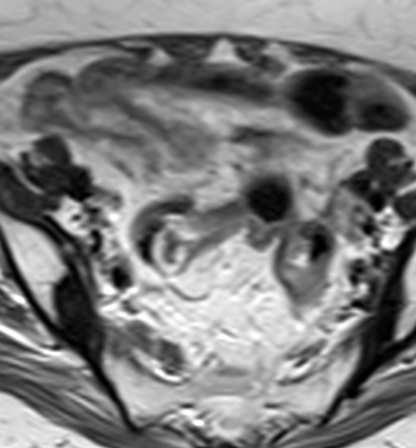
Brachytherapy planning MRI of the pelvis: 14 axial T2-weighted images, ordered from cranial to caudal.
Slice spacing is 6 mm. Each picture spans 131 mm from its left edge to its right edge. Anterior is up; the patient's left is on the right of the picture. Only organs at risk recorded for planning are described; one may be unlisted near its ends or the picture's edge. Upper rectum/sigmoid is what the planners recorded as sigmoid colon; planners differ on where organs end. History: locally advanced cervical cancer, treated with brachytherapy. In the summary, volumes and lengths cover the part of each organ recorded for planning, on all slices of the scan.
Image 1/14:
Organs at risk on this slice: the upper rectum/sigmoid colon. The upper rectum/sigmoid colon lies across the midline.
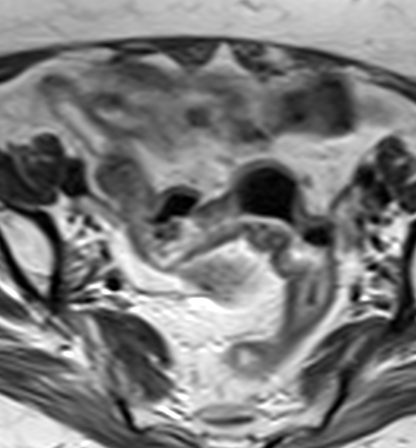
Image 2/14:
Organs at risk on this slice: the upper rectum/sigmoid colon. The upper rectum/sigmoid colon lies across the midline.
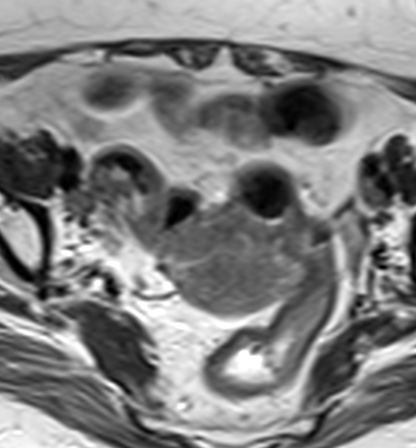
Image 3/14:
Organs at risk on this slice: the upper rectum/sigmoid colon.
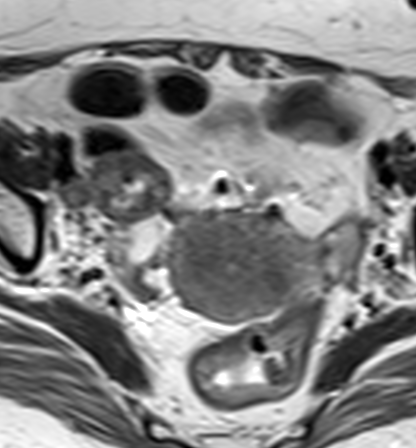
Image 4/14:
This slice includes the upper rectum/sigmoid colon. The upper rectum/sigmoid colon lies across the midline.
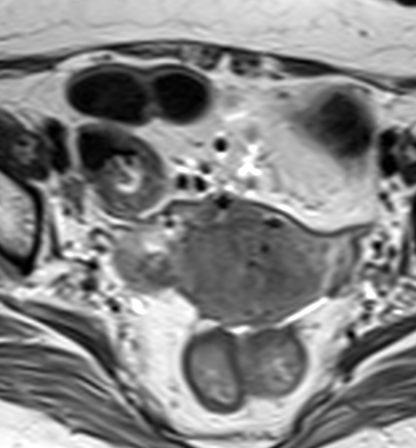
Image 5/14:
Organs at risk on this slice: the rectum.
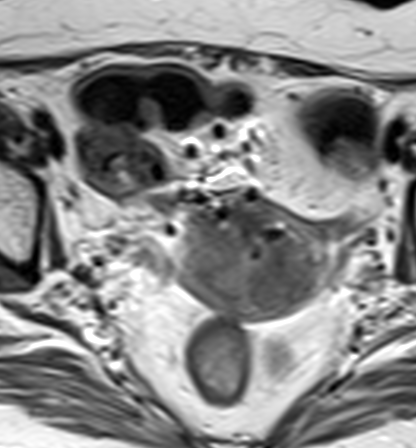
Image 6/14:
This slice includes the rectum. The rectum measures 21 x 29 mm (width x depth).
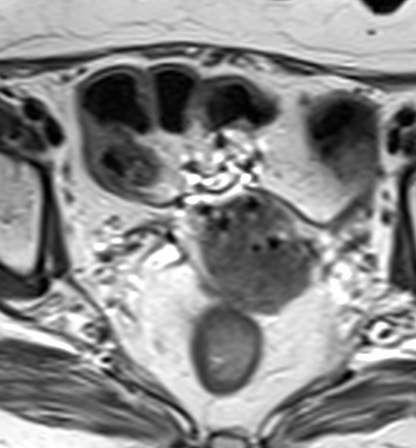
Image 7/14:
Organs at risk on this slice: the rectum.
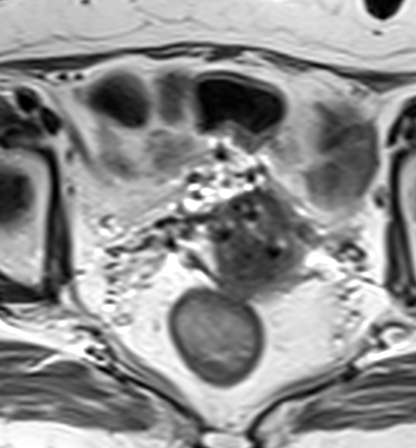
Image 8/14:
Organs at risk on this image: the bladder and the rectum. The rectum measures 29 x 32 mm (width x depth). The bladder and the rectum lie 38 mm apart at their closest.
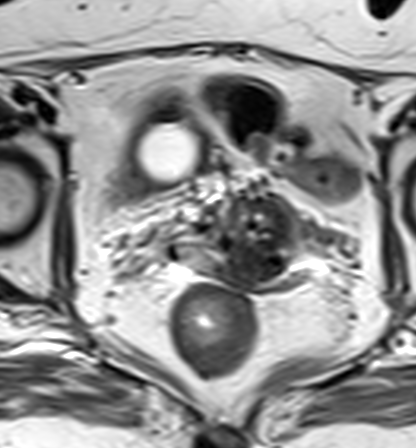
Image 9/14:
Organs at risk on this image: the bladder and the rectum. The bladder measures 43 x 40 mm (width x depth). A gap of 32 mm separates the bladder from the rectum on this image.
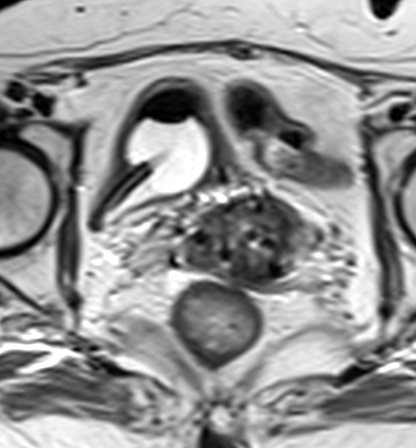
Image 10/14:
This slice includes the bladder and the rectum. The bladder is 46 x 48 mm in width and depth on this image.
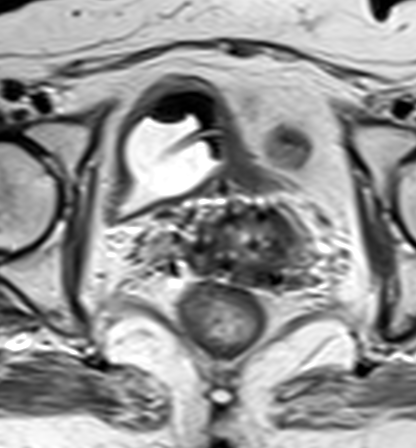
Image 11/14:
This slice includes the bladder and the rectum.
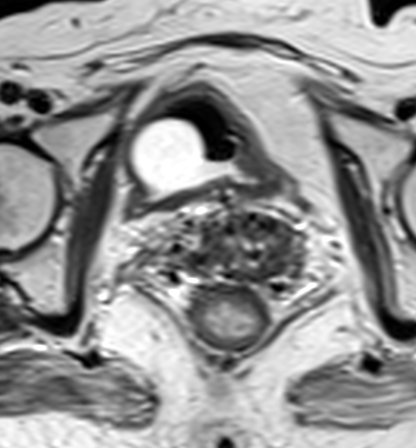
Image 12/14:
This slice includes the bladder and the rectum. The bladder and the rectum lie 28 mm apart at their closest.
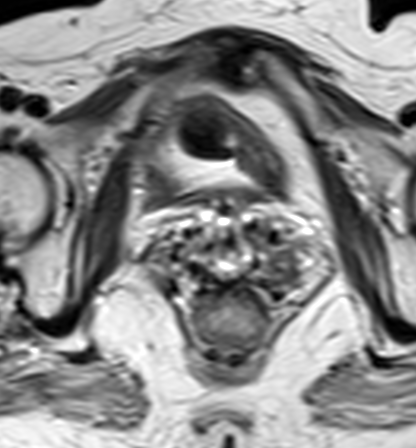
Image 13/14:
Organs at risk on this image: the bladder and the rectum. A gap of 29 mm separates the bladder from the rectum on this image.
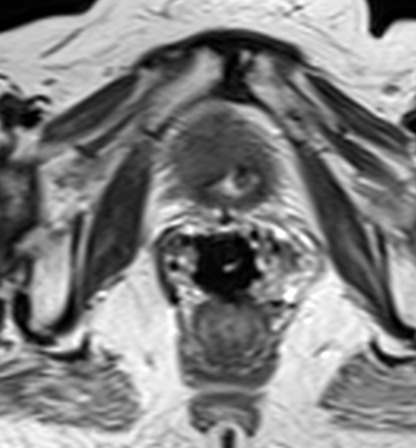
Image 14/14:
Organs at risk on this image: the bladder and the rectum. The rectum is 19 x 18 mm in width and depth here.
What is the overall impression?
The bladder takes up about 42 mL and is 3.9 cm tall as recorded. The recorded part of the rectum is 6.0 cm tall, about 32 mL. Upper rectum/sigmoid colon, recorded part: about 31 mL over 2.4 cm in height. The rectum is deepest on image 8 (32 mm front to back).